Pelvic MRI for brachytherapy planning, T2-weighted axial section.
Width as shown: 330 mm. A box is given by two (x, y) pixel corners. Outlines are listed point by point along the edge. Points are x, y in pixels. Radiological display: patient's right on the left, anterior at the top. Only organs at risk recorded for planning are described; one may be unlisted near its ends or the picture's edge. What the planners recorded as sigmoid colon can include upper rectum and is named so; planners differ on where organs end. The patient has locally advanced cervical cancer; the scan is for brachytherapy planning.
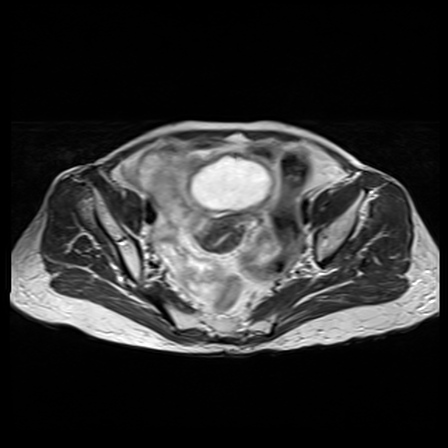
This image is taken about 4.5 cm cranial to the center of the femoral heads. Organs at risk on this slice: the urinary bladder and the upper rectum/sigmoid colon. The urinary bladder measures 64 x 42 mm (width x depth). The upper rectum/sigmoid colon is seen across the midline. The upper rectum/sigmoid colon lies 5 mm from the urinary bladder.
The urinary bladder lies at outline (221, 154) (255, 158) (273, 172) (273, 186) (261, 202) (248, 209) (221, 210) (195, 203) (188, 196) (189, 174) (199, 164).
The upper rectum/sigmoid colon is seen at box (155, 150)-(307, 307).